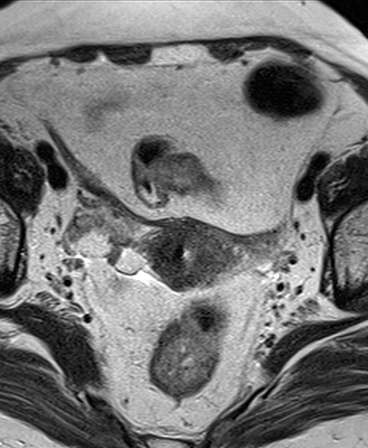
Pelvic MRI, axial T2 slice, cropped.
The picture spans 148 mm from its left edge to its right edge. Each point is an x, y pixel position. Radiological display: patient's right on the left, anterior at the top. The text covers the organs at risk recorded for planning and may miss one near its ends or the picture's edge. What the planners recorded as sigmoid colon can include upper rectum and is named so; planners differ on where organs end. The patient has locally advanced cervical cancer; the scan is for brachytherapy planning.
The rectum measures 3.2 x 4.0 cm (width x depth).
The rectum lies at (178, 370).